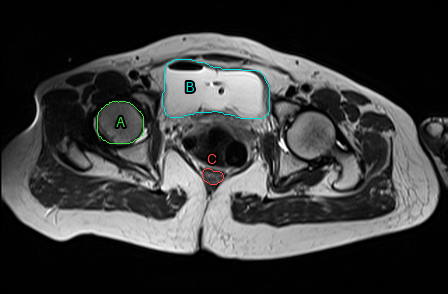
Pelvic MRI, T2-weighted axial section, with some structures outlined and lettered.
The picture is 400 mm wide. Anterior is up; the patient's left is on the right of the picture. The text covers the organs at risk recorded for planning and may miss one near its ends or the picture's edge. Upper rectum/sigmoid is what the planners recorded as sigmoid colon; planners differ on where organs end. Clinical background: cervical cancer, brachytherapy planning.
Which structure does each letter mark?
A: right femoral head
B: bladder
C: rectum
The slice passes near the center of the femoral heads. The bladder measures 96 x 54 mm (width x depth).